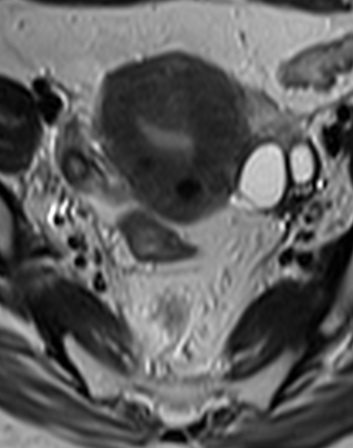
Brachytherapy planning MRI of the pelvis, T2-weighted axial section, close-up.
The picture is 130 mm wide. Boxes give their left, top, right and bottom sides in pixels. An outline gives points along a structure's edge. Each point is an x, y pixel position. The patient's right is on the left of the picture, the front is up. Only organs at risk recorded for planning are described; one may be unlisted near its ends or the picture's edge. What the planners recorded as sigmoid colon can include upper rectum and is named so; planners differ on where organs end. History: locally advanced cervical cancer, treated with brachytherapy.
The upper rectum/sigmoid lies to the patient's right of the midline.
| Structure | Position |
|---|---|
| upper rectum/sigmoid | box left=119, top=207, right=196, bottom=264 |